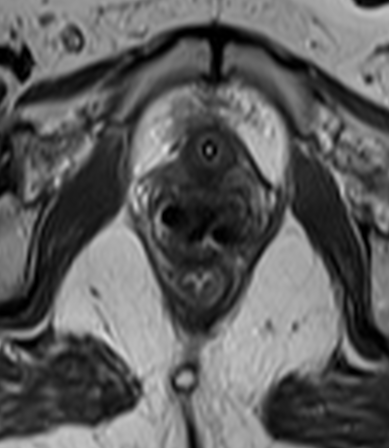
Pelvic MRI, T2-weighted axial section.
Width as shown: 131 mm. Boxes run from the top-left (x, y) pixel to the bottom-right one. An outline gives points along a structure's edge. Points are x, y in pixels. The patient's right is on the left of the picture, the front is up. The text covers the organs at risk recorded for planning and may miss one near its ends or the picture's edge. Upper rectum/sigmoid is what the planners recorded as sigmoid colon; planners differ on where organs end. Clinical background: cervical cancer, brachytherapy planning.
This slice includes the rectum. The rectum is 19 x 13 mm in width and depth here.
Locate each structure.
Rectum: outline 197,266 218,266 225,273 225,283 211,300 194,300 173,280 177,269.